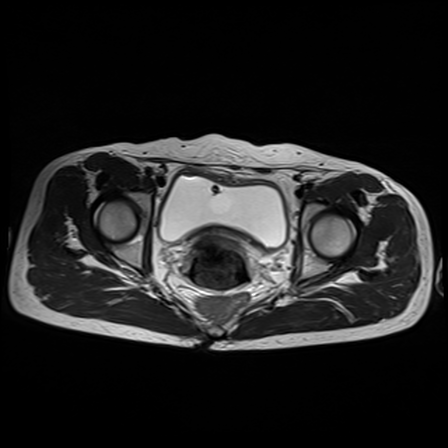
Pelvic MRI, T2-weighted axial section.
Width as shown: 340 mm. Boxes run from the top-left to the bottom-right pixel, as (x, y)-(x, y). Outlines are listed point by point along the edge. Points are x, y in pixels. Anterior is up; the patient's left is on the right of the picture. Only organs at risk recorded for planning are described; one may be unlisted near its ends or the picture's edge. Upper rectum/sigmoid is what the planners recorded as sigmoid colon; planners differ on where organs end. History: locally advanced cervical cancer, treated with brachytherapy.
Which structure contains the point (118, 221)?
Right femoral head.
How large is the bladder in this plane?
The bladder measures 9.8 x 6.2 cm (width x depth).
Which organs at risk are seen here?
Organs at risk on this image: the bladder, the rectum and both femoral heads.
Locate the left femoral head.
Box (311, 213)-(355, 255).
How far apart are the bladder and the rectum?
A gap of 37 mm separates the bladder from the rectum on this image.
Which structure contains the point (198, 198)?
Bladder.